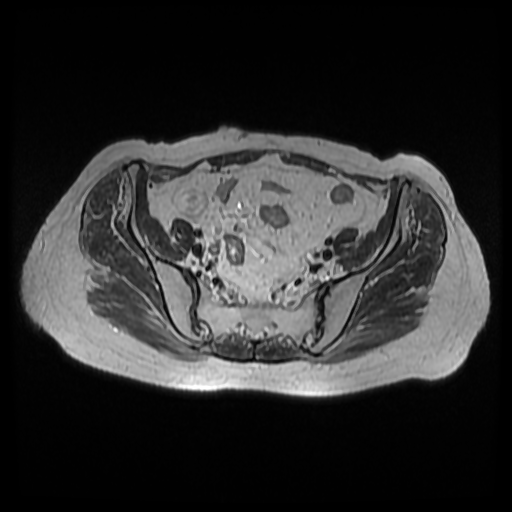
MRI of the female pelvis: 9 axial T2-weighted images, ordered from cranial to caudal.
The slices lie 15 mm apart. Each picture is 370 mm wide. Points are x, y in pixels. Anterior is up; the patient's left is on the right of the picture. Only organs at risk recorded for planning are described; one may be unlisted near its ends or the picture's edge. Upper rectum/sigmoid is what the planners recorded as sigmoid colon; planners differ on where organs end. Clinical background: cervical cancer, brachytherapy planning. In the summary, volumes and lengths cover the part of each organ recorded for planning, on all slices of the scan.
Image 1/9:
Level: about 6.5 cm above the center of the femoral heads. Points: upper rectum/sigmoid colon (235, 248). The upper rectum/sigmoid colon is seen to the patient's right of the midline.
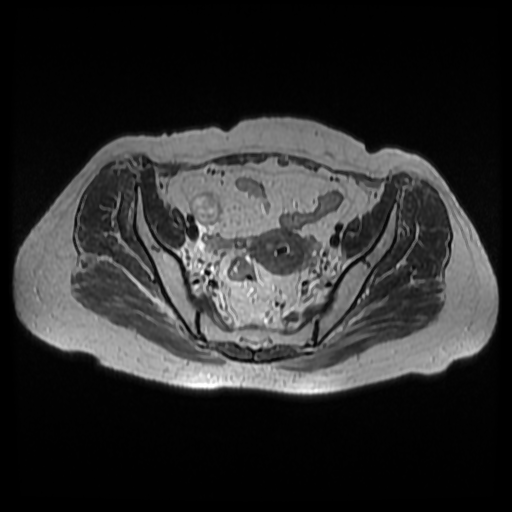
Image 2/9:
This image is taken about 5 cm above the center of the femoral heads. Points: upper rectum/sigmoid colon (241, 268). The upper rectum/sigmoid colon is seen to the patient's right of the midline.
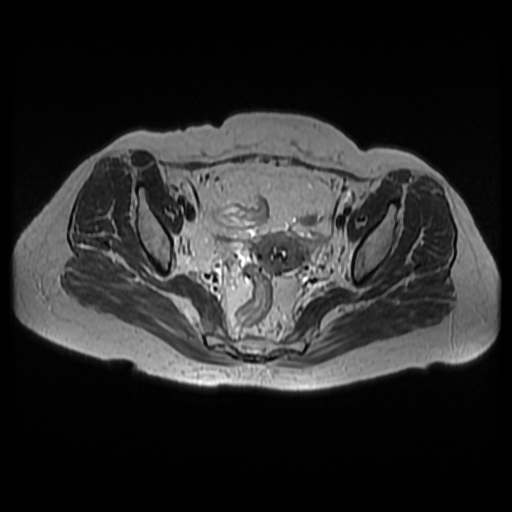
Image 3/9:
The slice passes about 3.5 cm cranial to the center of the femoral heads. Points: upper rectum/sigmoid colon (257, 308).
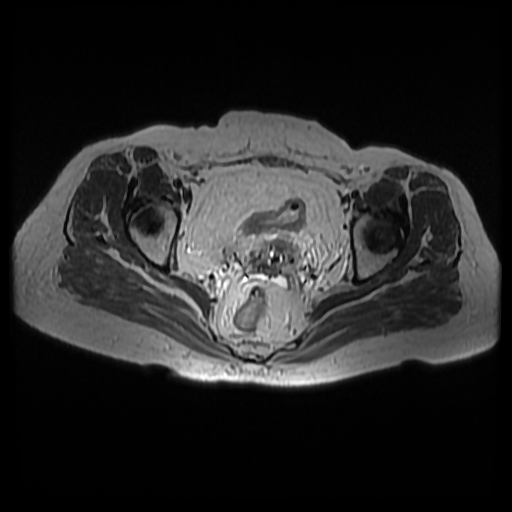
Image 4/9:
The slice passes about 2 cm cranial to the center of the femoral heads. Points: bladder (292, 216), rectum (247, 316). The bladder is 5.0 x 2.6 cm in width and depth on this image.
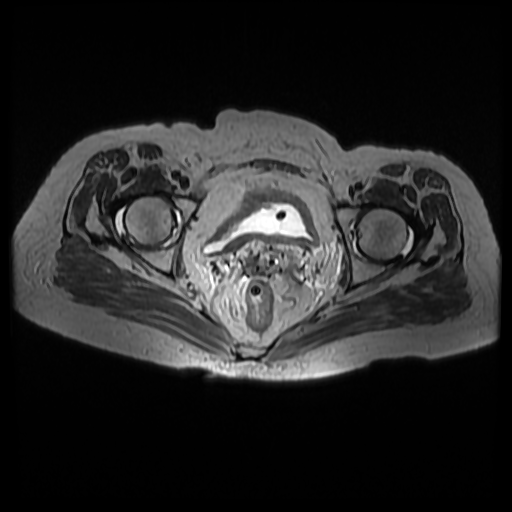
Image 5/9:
The slice passes near the widest part of the femoral heads. Points: bladder (263, 212), rectum (259, 298), right femoral head (148, 221), left femoral head (382, 233).
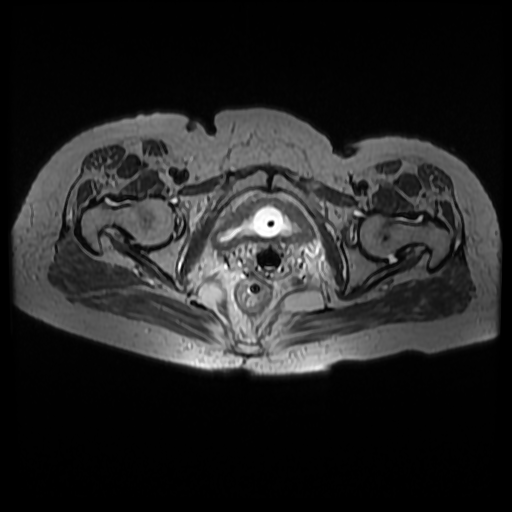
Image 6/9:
The slice passes about 1 cm caudal to the center of the femoral heads. Points: bladder (259, 217), rectum (252, 295).
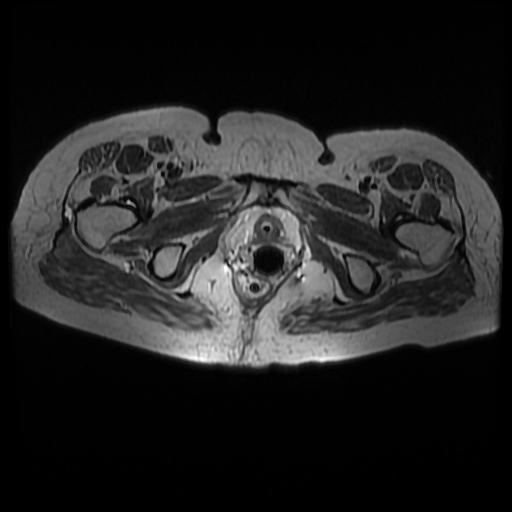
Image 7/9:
This image is taken about 2.5 cm below the center of the femoral heads. Points: rectum (250, 286).
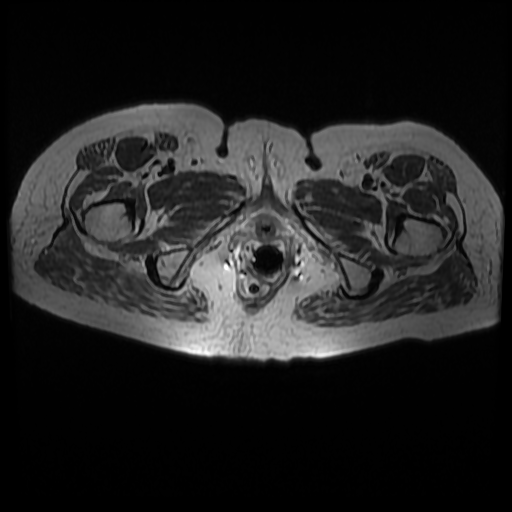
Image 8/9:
This image is taken about 4 cm caudal to the center of the femoral heads. Points: rectum (250, 287).
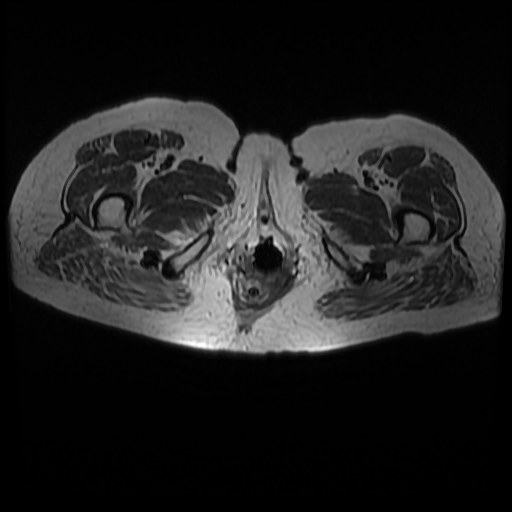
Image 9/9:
Level: about 5.5 cm below the center of the femoral heads. Points: rectum (253, 291). The rectum measures 2.3 x 2.6 cm (width x depth).
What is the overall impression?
- Bladder, as recorded: about 82 mL, 5.0 cm tall.
- The recorded part of the rectum is 9.0 cm tall, about 43 mL.
- The recorded part of the upper rectum/sigmoid colon is 4.0 cm tall, about 17 mL.
- The rectum is deepest on image 5 (40 mm front to back).
- The femoral heads are widest near image 5.